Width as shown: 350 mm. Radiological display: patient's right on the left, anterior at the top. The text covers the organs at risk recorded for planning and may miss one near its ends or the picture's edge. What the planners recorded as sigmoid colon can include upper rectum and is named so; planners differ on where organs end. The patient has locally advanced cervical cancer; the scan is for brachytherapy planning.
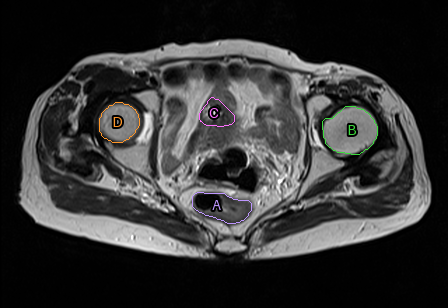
Pelvic MRI, axial T2 slice, with some structures outlined and lettered.
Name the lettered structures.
A: rectum
B: left femoral head
C: bladder
D: right femoral head
Level: about 1 cm cranial to the center of the femoral heads. The bladder is 2.8 x 2.4 cm in width and depth on this image. A gap of 52 mm separates the bladder from the rectum on this image.